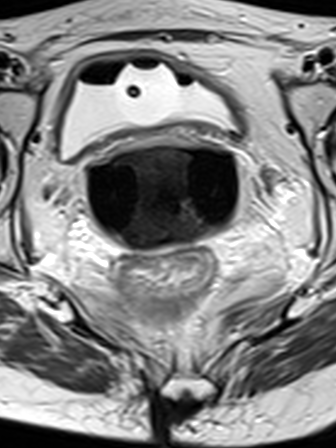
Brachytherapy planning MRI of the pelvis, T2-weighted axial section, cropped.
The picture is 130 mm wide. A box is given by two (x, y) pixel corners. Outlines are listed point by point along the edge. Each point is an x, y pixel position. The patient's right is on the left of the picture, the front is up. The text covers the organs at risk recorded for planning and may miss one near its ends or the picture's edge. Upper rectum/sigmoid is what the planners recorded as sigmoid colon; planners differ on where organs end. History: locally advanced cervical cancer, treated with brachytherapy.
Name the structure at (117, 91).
Urinary bladder.
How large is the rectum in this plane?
The rectum is 4.3 x 3.3 cm in width and depth here.
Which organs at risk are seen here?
This slice includes the urinary bladder and the rectum.
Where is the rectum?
Outline (185, 248) (209, 248) (219, 258) (219, 275) (183, 323) (168, 331) (154, 328) (137, 314) (110, 270) (122, 256) (166, 256).
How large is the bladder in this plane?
The urinary bladder is 7.6 x 4.5 cm in width and depth on this image.